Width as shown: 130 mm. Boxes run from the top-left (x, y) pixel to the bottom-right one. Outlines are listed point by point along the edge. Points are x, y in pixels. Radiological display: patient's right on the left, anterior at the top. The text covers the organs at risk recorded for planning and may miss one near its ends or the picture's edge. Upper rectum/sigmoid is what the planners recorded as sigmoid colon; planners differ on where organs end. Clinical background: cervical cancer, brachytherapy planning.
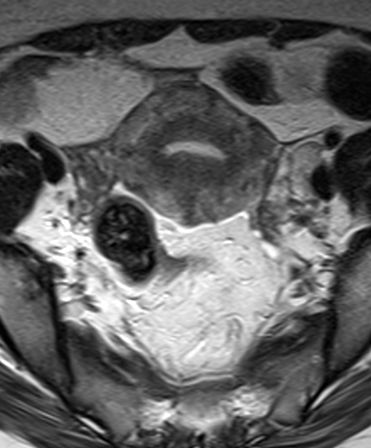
Brachytherapy planning MRI of the pelvis, axial T2 slice, magnified view.
The upper rectum/sigmoid lies to the patient's right of the midline.
The upper rectum/sigmoid is seen at outline 75,143 104,143 113,152 118,165 118,192 149,220 156,245 150,279 127,277 86,242 65,172 65,154.